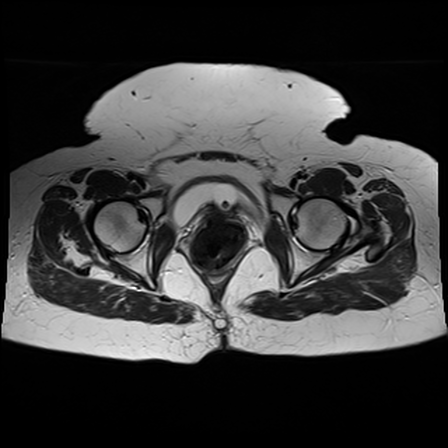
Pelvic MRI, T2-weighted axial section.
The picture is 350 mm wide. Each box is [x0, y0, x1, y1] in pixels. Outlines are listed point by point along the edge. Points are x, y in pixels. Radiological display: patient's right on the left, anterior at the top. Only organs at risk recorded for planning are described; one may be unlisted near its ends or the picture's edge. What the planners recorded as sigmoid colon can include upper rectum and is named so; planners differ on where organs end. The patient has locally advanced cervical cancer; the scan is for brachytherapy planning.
The slice passes near the widest part of the femoral heads. This slice includes the urinary bladder, the rectum and both femoral heads. The urinary bladder measures 72 x 40 mm (width x depth). The urinary bladder and the rectum lie 43 mm apart at their closest.
The urinary bladder is seen at outline 199,177 231,177 238,179 258,199 262,213 261,217 252,217 245,209 237,205 231,205 230,207 224,209 209,202 202,206 184,226 175,226 171,217 171,203 174,196 177,191 186,182.
The rectum occupies outline 227,269 231,269 233,273 221,283 213,283 206,279 207,275 217,275.
The right femoral head lies at outline 109,202 133,206 136,216 144,226 136,244 130,248 115,251 94,235 94,219 98,210.
The left femoral head occupies outline 318,198 329,199 345,213 345,226 342,231 331,244 322,248 308,247 294,233 294,226 300,209 305,203.